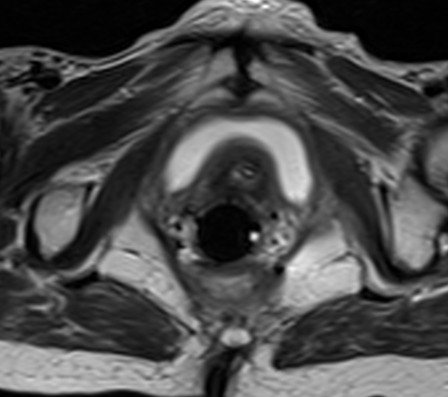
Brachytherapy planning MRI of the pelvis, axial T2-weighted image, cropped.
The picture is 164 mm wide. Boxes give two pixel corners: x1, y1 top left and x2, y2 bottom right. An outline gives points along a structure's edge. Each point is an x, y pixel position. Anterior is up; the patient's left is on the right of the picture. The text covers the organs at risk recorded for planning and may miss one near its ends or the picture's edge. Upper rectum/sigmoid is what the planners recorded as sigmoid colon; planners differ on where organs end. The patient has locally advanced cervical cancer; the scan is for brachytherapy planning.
Organs at risk on this image: the urinary bladder and the rectum. The urinary bladder is 5.6 x 3.5 cm in width and depth on this image.
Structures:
- Urinary bladder: box x1=161 y1=111 x2=314 y2=205
- Rectum: box x1=193 y1=264 x2=266 y2=300